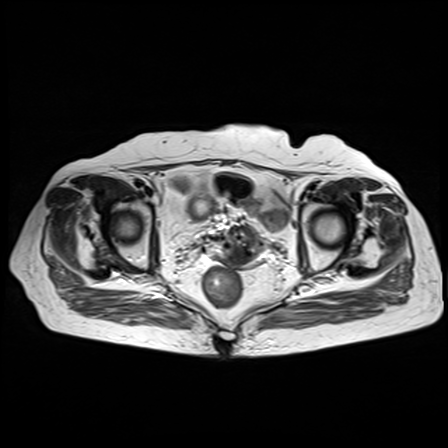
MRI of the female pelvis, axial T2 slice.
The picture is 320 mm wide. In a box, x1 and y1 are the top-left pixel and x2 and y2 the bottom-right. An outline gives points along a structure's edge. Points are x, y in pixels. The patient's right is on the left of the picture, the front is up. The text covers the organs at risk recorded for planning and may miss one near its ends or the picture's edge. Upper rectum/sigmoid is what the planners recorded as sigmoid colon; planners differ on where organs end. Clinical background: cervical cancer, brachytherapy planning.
This image is taken about 1.5 cm above the center of the femoral heads. The bladder measures 2.1 x 1.9 cm (width x depth). A gap of 34 mm separates the bladder from the rectum on this image.
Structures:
- Bladder: box x1=188 y1=193 x2=216 y2=219
- Rectum: box x1=202 y1=265 x2=241 y2=308
- Right femoral head: box x1=112 y1=213 x2=139 y2=238
- Left femoral head: box x1=312 y1=211 x2=345 y2=244